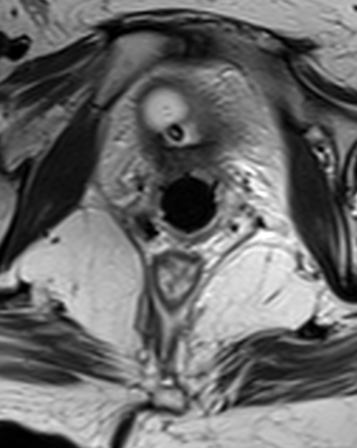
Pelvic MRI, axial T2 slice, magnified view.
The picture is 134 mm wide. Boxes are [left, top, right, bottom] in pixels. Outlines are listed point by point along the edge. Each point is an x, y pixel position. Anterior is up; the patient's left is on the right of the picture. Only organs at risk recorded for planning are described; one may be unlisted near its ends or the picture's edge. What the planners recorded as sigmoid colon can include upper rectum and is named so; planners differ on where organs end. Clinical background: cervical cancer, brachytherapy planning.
Organs at risk on this slice: the urinary bladder and the rectum. The urinary bladder measures 29 x 20 mm (width x depth).
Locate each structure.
Urinary bladder: outline 162,80 198,86 210,97 215,117 210,122 182,119 165,131 151,131 142,119 142,97.
The rectum occupies outline 170,249 190,255 198,263 198,275 176,303 170,303 156,283 156,261.